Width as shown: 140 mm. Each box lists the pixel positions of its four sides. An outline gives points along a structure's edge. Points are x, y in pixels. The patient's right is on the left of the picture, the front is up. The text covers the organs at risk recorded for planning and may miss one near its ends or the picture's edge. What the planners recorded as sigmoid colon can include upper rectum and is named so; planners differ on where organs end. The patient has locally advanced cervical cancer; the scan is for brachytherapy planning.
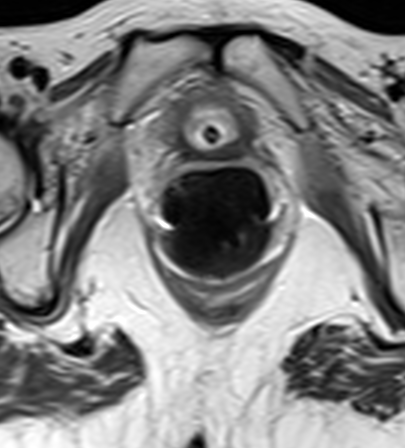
Pelvic MRI, axial T2 slice, magnified view.
The bladder measures 30 x 26 mm (width x depth). The rectum is 40 x 20 mm in width and depth here.
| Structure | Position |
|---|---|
| bladder | outline (207, 88) (222, 88) (237, 96) (252, 111) (255, 132) (228, 156) (195, 159) (174, 144) (171, 123) (183, 102) |
| rectum | outline (270, 264) (275, 264) (281, 273) (240, 311) (228, 317) (210, 317) (207, 314) (201, 314) (168, 287) (168, 278) (174, 273) (192, 284) (222, 287) (225, 284) (240, 281) |